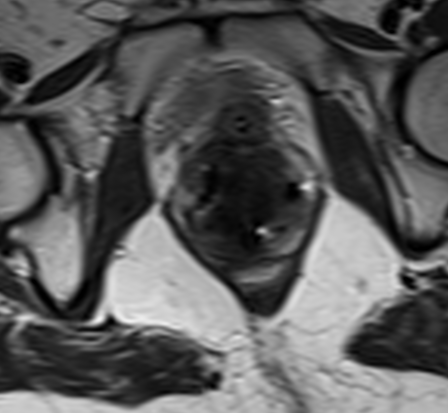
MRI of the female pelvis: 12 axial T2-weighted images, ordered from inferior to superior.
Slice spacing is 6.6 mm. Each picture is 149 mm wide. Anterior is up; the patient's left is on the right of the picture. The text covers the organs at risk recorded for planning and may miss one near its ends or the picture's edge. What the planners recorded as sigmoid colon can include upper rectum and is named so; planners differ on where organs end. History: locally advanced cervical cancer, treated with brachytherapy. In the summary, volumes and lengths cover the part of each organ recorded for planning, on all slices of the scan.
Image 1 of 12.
This slice includes the rectum. The rectum is 2.5 x 1.9 cm in width and depth here.
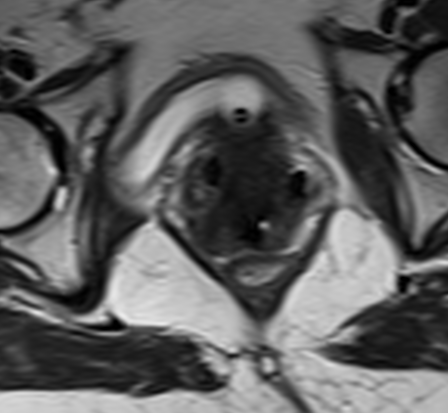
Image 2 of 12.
Organs at risk on this image: the urinary bladder and the rectum. The rectum is 2.7 x 1.9 cm in width and depth here.
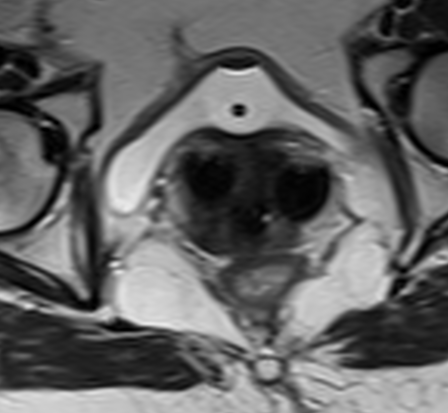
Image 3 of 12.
Organs at risk on this slice: the urinary bladder and the rectum. The urinary bladder measures 8.7 x 6.1 cm (width x depth). A gap of 37 mm separates the urinary bladder from the rectum on this image.
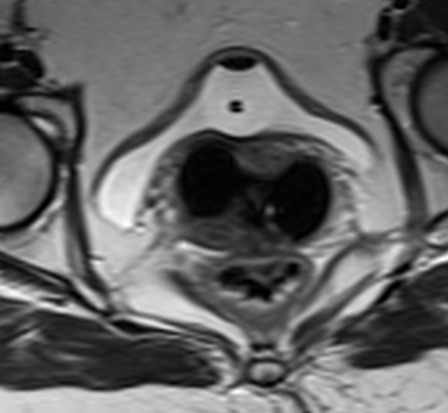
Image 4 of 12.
Organs at risk on this slice: the urinary bladder and the rectum. The urinary bladder measures 9.6 x 6.1 cm (width x depth). The urinary bladder and the rectum lie 16 mm apart at their closest.
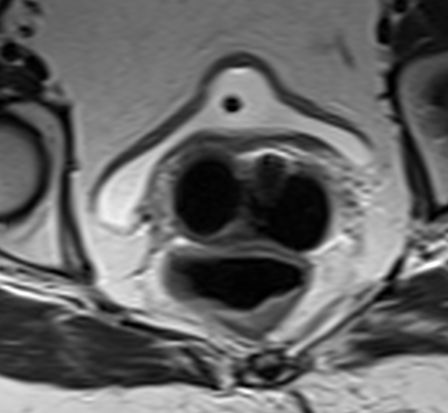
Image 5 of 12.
Organs at risk on this slice: the urinary bladder and the rectum. The rectum is 4.9 x 3.0 cm in width and depth here. The urinary bladder and the rectum lie 15 mm apart at their closest.
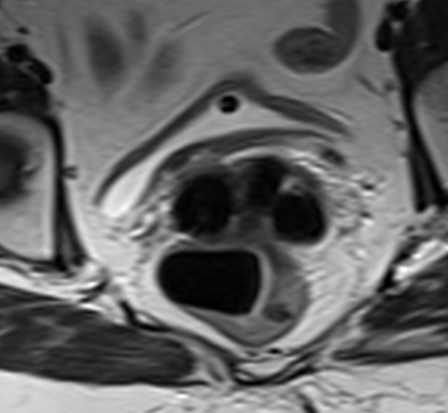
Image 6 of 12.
This slice includes the urinary bladder and the rectum.
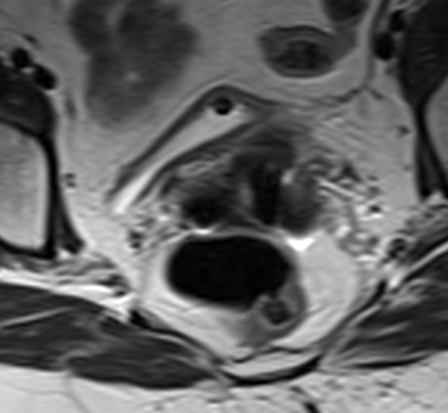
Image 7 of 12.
Organs at risk on this slice: the urinary bladder and the rectum. The rectum measures 5.2 x 4.0 cm (width x depth).
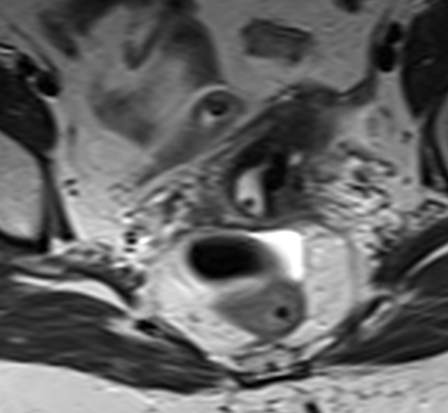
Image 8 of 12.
Organs at risk on this slice: the urinary bladder. The urinary bladder measures 3.4 x 2.8 cm (width x depth).
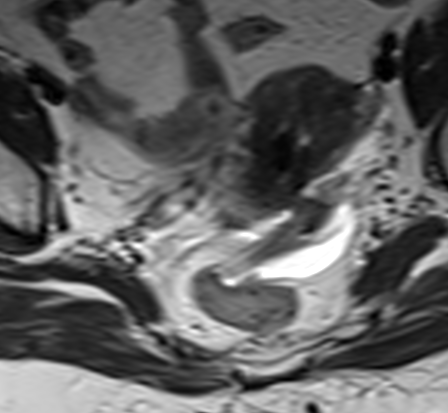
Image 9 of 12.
Organs at risk on this image: the upper rectum/sigmoid.
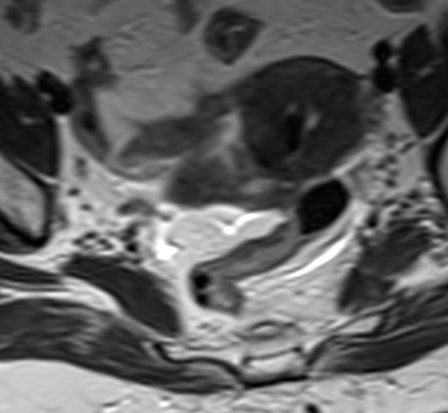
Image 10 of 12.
This slice includes the upper rectum/sigmoid. The upper rectum/sigmoid lies across the midline.
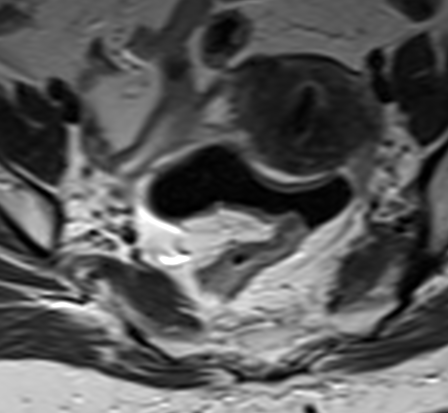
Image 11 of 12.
This slice includes the upper rectum/sigmoid. The upper rectum/sigmoid lies across the midline.
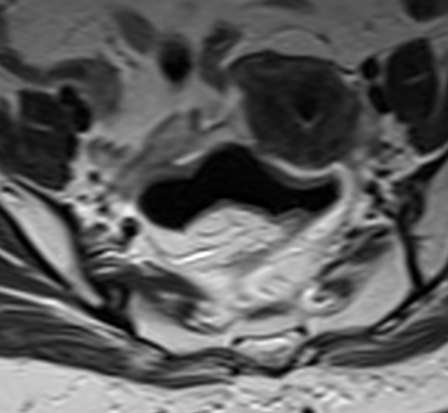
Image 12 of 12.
This slice includes the upper rectum/sigmoid. The upper rectum/sigmoid lies across the midline.
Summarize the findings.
Urinary bladder, as recorded: about 63 mL, 5.0 cm tall. The recorded part of the rectum is 5.3 cm tall, about 42 mL. The recorded part of the upper rectum/sigmoid is 2.6 cm tall, about 34 mL. The rectum is deepest on image 7 (40 mm front to back).